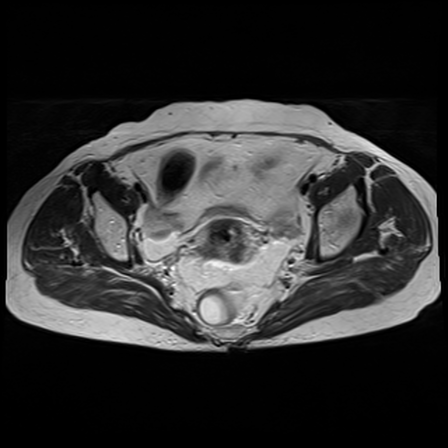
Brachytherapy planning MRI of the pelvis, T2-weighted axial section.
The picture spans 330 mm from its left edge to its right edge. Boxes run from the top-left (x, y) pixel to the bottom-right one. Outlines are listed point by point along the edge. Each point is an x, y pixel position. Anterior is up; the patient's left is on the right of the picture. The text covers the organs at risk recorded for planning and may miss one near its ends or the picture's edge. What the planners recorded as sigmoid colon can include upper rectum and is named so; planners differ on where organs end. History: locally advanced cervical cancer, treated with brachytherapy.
Level: about 2.5 cm above the center of the femoral heads. The rectum is 35 x 31 mm in width and depth here. This slice cuts the urinary bladder in two places.
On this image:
- Urinary bladder (part 1): outline 214,206 233,206 263,217 266,221 219,214 199,223 189,234 182,233 207,207
- Urinary bladder (part 2): box (231, 164) to (238, 171)
- Rectum: box (197, 283) to (244, 324)